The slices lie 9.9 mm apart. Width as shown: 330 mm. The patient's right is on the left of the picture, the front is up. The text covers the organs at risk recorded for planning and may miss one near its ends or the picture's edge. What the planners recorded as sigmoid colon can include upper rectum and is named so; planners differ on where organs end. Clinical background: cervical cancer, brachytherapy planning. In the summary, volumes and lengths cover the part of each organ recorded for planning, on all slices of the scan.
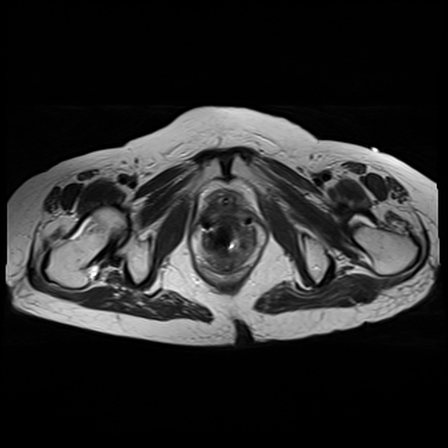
Pelvic MRI: 10 axial T2-weighted images, ordered from caudal to cranial.
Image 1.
The slice passes about 2.5 cm caudal to the center of the femoral heads. This slice includes the rectum.
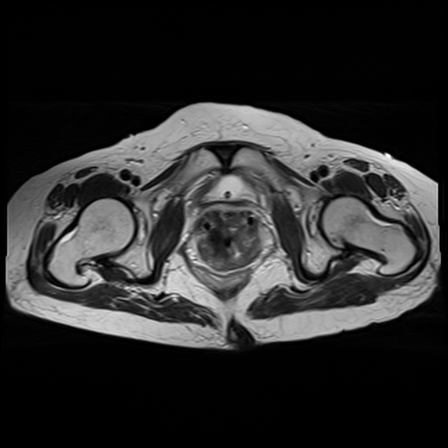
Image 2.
Level: about 1.5 cm caudal to the center of the femoral heads. Organs at risk on this slice: the bladder and the rectum.
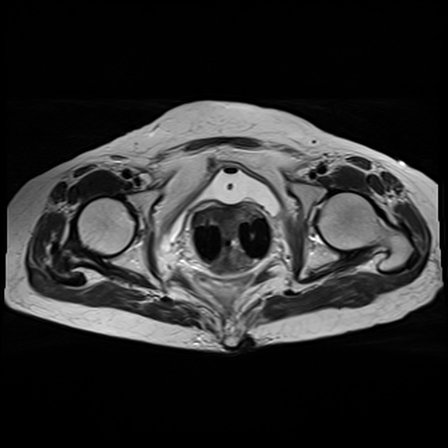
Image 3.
The slice passes near the center of the femoral heads. Organs at risk on this slice: the bladder, the rectum and the right femoral head. The bladder is 9.2 x 7.1 cm in width and depth on this image.
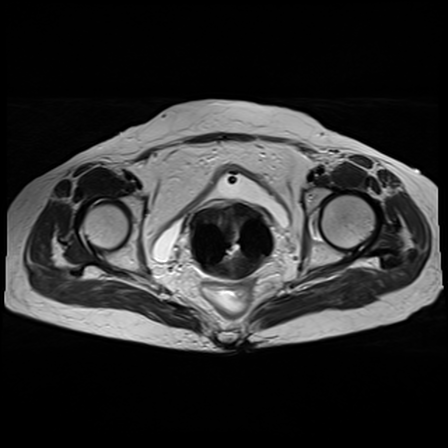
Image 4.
The slice passes near the center of the femoral heads. This slice includes the bladder, the rectum and both femoral heads. On this section the femoral heads are 3.5 cm (right) and 4.1 cm (left) across.
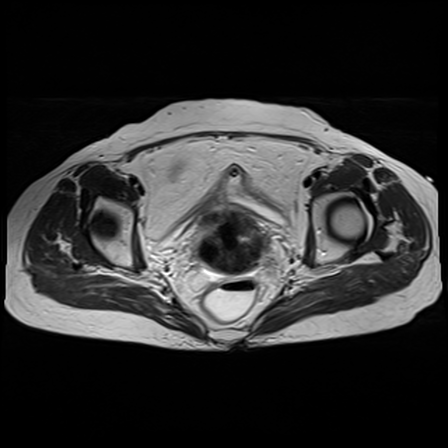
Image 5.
This image is taken about 1.5 cm cranial to the center of the femoral heads. This slice includes the bladder, the rectum and the left femoral head. The rectum measures 4.2 x 3.5 cm (width x depth).
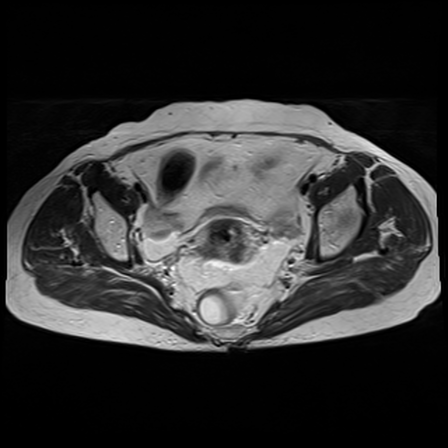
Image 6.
Level: about 2.5 cm cranial to the center of the femoral heads. Organs at risk on this slice: the bladder and the rectum. This slice cuts the bladder in two places.
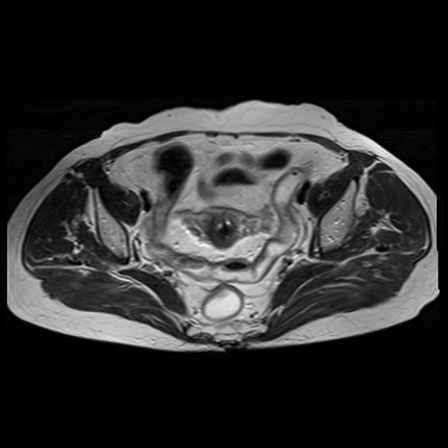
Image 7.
Level: about 3.5 cm above the center of the femoral heads. Organs at risk on this image: the rectum.
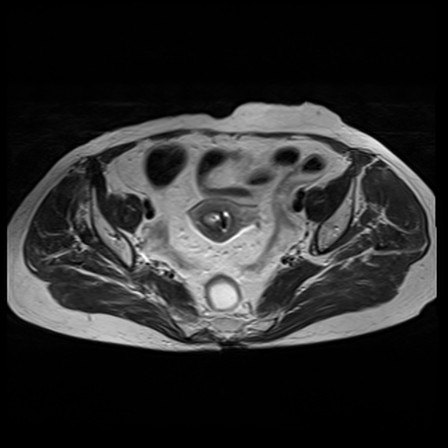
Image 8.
This image is taken about 4.5 cm above the center of the femoral heads. This slice includes the rectum.
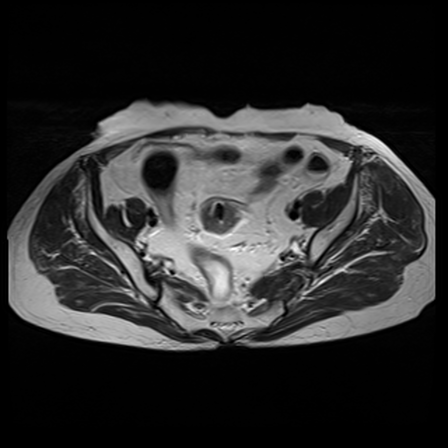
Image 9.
Level: about 5.5 cm above the center of the femoral heads. This slice includes the upper rectum/sigmoid.
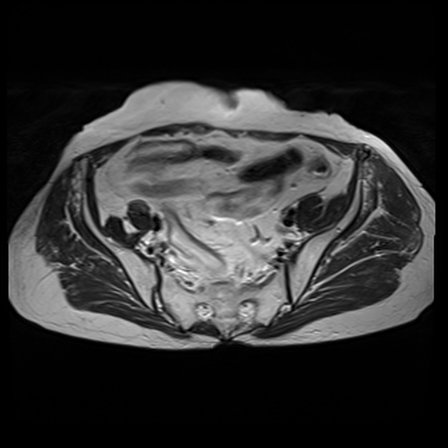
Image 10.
The slice passes about 6.5 cm above the center of the femoral heads. Organs at risk on this slice: the upper rectum/sigmoid. The upper rectum/sigmoid is seen to the patient's right of the midline.
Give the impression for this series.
- Bladder, as recorded: about 68 mL, 4.6 cm tall.
- Rectum, recorded part: about 50 mL over 7.9 cm.
- The recorded part of the upper rectum/sigmoid is 1.6 cm tall, about 17 mL.
- The rectum is deepest on image 5 (35 mm front to back).
- The femoral heads are widest near image 4.